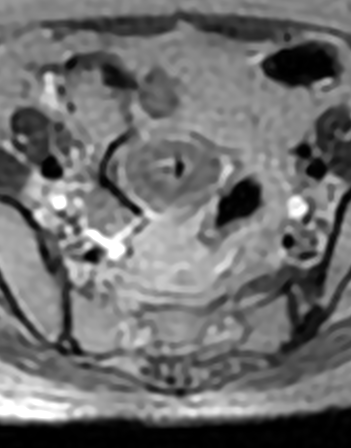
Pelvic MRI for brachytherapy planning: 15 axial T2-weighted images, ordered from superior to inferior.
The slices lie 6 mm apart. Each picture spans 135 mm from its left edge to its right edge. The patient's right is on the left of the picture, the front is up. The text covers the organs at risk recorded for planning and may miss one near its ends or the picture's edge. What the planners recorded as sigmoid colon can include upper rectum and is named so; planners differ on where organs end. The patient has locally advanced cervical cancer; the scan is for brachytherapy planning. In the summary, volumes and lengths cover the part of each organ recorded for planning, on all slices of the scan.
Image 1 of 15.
Organs at risk on this image: the upper rectum/sigmoid. The upper rectum/sigmoid lies to the patient's left of the midline.
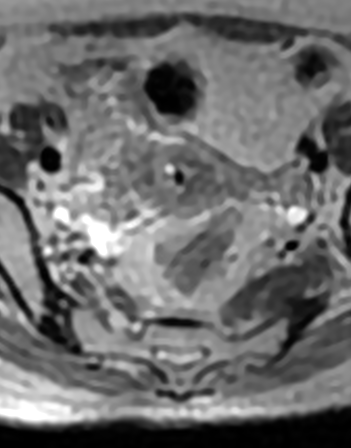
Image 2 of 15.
Organs at risk on this image: the upper rectum/sigmoid. The upper rectum/sigmoid is seen across the midline.
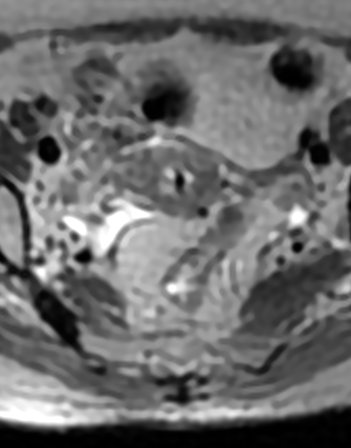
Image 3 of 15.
This slice includes the upper rectum/sigmoid. The upper rectum/sigmoid is seen across the midline.
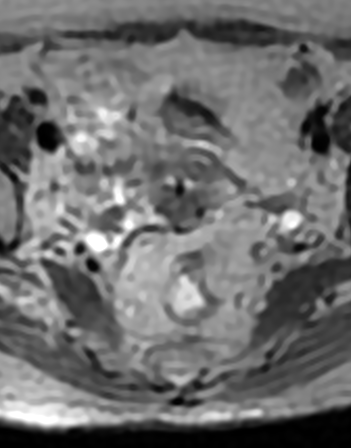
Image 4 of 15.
Organs at risk on this image: the rectum. The rectum measures 22 x 29 mm (width x depth).
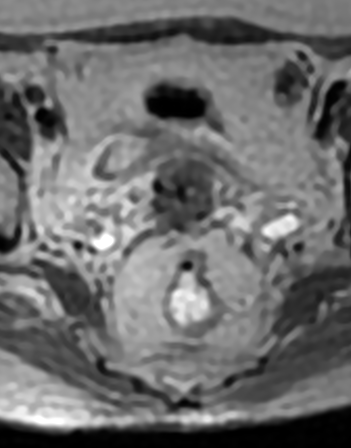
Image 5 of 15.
Organs at risk on this image: the urinary bladder and the rectum. The urinary bladder measures 22 x 18 mm (width x depth).
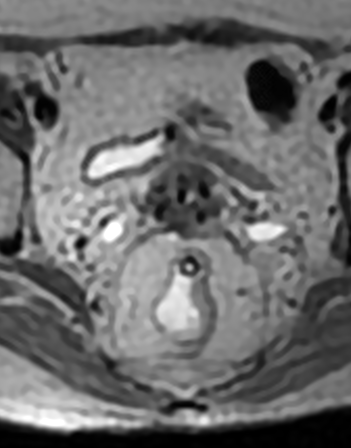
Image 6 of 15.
This slice includes the urinary bladder and the rectum.
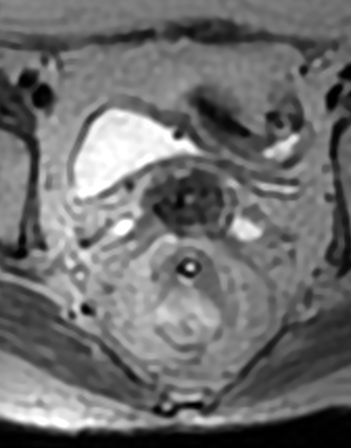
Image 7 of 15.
Organs at risk on this image: the urinary bladder and the rectum. The urinary bladder is 96 x 43 mm in width and depth on this image.
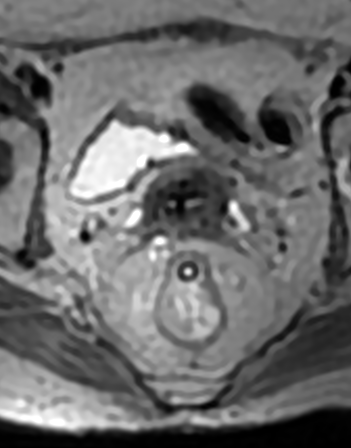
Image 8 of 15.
Organs at risk on this image: the urinary bladder and the rectum. The rectum measures 27 x 36 mm (width x depth).
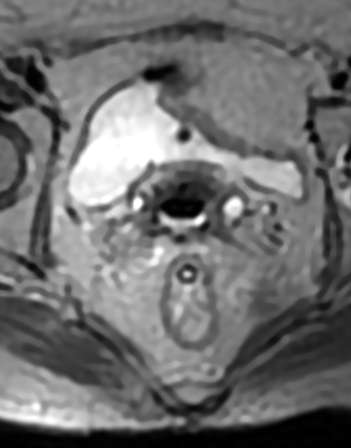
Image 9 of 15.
Organs at risk on this image: the urinary bladder and the rectum. The rectum is 21 x 36 mm in width and depth here. The urinary bladder and the rectum lie 31 mm apart at their closest.
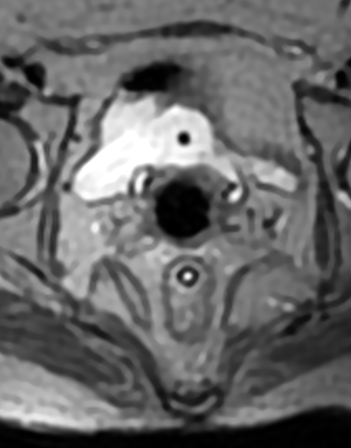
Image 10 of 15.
Organs at risk on this slice: the urinary bladder and the rectum. The urinary bladder is 91 x 56 mm in width and depth on this image. The rectum measures 19 x 32 mm (width x depth). The urinary bladder and the rectum lie 25 mm apart at their closest.
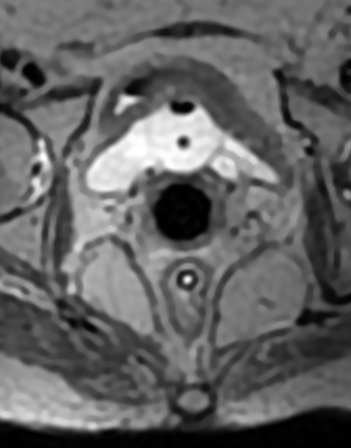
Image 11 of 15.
This slice includes the urinary bladder and the rectum. The urinary bladder measures 84 x 54 mm (width x depth).
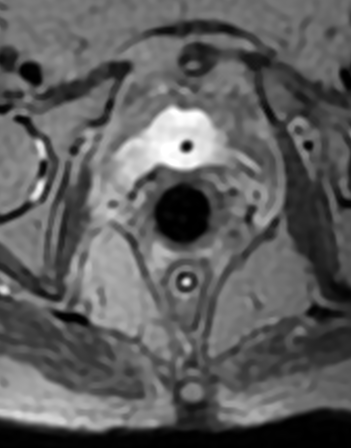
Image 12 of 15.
This slice includes the urinary bladder and the rectum. The urinary bladder is 66 x 49 mm in width and depth on this image. The rectum is 19 x 28 mm in width and depth here.
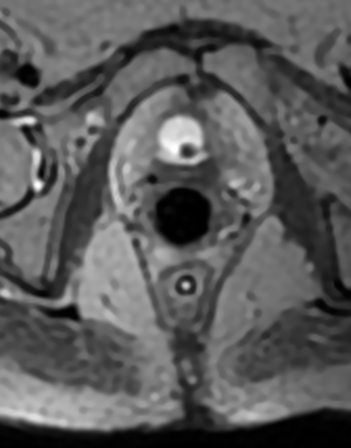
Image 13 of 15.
Organs at risk on this image: the urinary bladder and the rectum. The urinary bladder measures 30 x 26 mm (width x depth). The rectum is 20 x 24 mm in width and depth here. The urinary bladder and the rectum lie 37 mm apart at their closest.
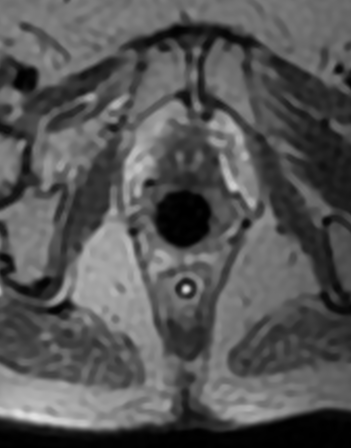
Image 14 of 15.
Organs at risk on this image: the rectum. The rectum measures 18 x 23 mm (width x depth).
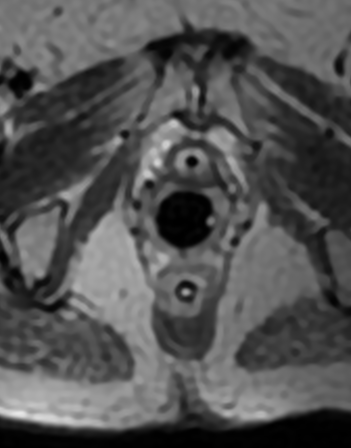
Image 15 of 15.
This slice includes the rectum. The rectum measures 18 x 20 mm (width x depth).
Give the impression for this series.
The urinary bladder takes up about 105 mL and is 5.4 cm tall as recorded. The recorded part of the rectum is 6.9 cm tall, about 38 mL. The recorded part of the upper rectum/sigmoid is 2.1 cm tall, about 14 mL. The rectum is deepest on image 7 (39 mm front to back).